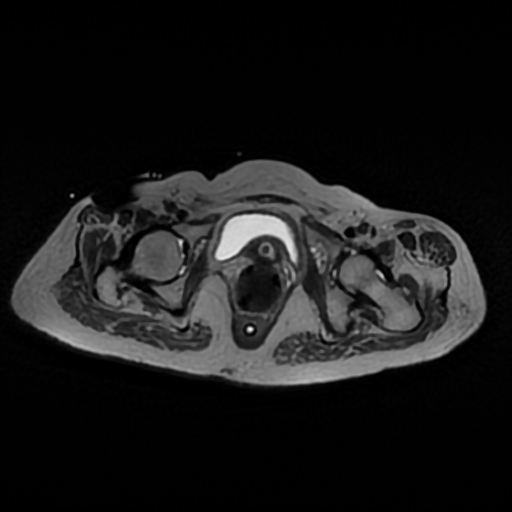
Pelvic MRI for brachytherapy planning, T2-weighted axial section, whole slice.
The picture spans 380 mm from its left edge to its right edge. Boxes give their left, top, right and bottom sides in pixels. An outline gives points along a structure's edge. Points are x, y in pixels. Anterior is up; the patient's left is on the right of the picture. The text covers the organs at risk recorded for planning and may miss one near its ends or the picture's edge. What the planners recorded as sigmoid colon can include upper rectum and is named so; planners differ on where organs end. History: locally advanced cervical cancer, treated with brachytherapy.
The slice passes about 1.5 cm below the center of the femoral heads. Organs at risk on this slice: the bladder and the rectum. The bladder measures 6.6 x 4.3 cm (width x depth). The rectum is 2.4 x 2.0 cm in width and depth here. A gap of 43 mm separates the bladder from the rectum on this image.
The bladder is seen at box left=212, top=209, right=300, bottom=266.
The rectum occupies box left=237, top=316, right=268, bottom=342.